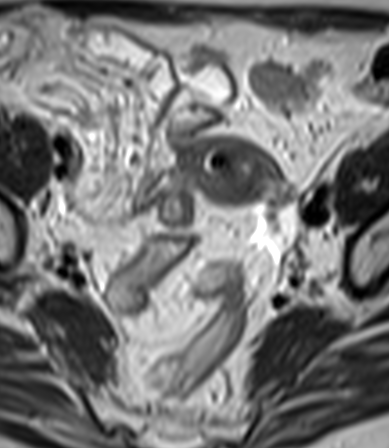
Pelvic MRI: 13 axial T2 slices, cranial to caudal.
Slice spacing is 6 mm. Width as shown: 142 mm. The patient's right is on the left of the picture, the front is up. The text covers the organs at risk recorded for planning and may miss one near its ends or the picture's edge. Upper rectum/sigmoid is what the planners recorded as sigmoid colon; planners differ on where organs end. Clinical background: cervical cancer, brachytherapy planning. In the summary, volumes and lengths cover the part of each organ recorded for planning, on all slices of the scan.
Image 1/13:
Organs at risk on this slice: the upper rectum/sigmoid colon. The upper rectum/sigmoid colon appears as two separate parts on this slice.
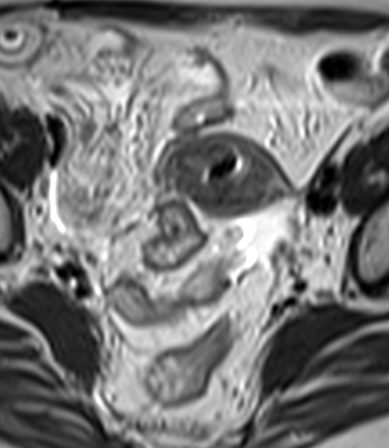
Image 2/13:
This slice includes the upper rectum/sigmoid colon. This slice cuts the upper rectum/sigmoid colon in three places.
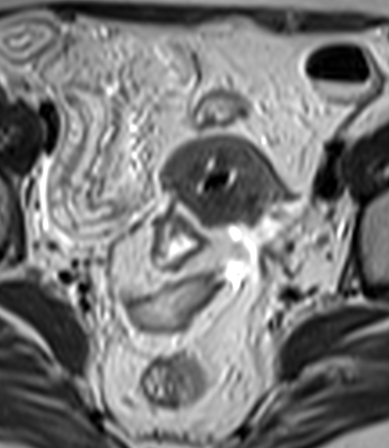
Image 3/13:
This slice includes the upper rectum/sigmoid colon. This slice cuts the upper rectum/sigmoid colon in two places.
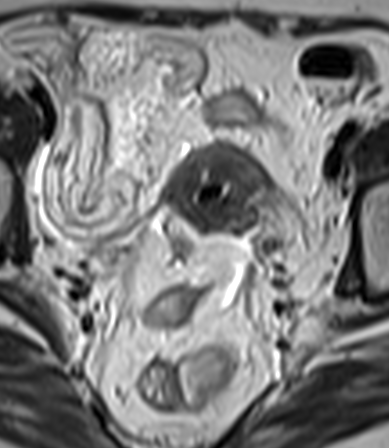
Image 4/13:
This slice includes the upper rectum/sigmoid colon. The upper rectum/sigmoid colon appears as two separate parts on this slice.
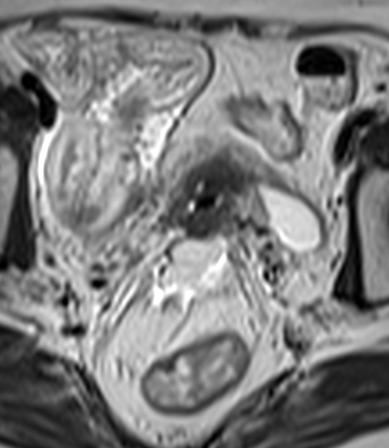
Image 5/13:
This slice includes the urinary bladder and the rectum. The urinary bladder measures 24 x 26 mm (width x depth). The rectum measures 38 x 29 mm (width x depth).
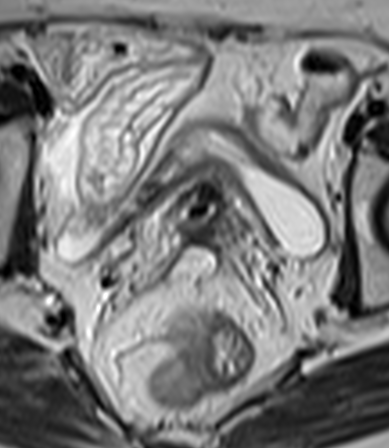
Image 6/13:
This slice includes the urinary bladder and the rectum.
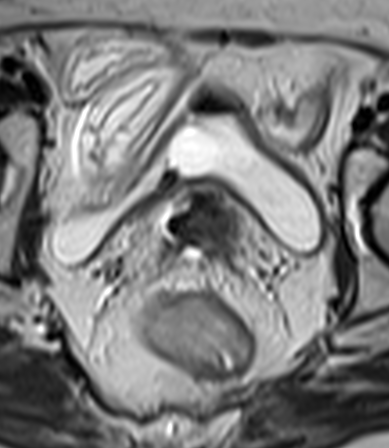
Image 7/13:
This slice includes the urinary bladder and the rectum. The rectum is 39 x 34 mm in width and depth here. A gap of 29 mm separates the urinary bladder from the rectum on this image.
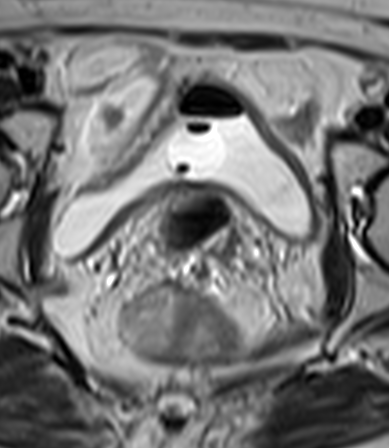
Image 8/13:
This slice includes the urinary bladder and the rectum. The rectum measures 39 x 30 mm (width x depth).
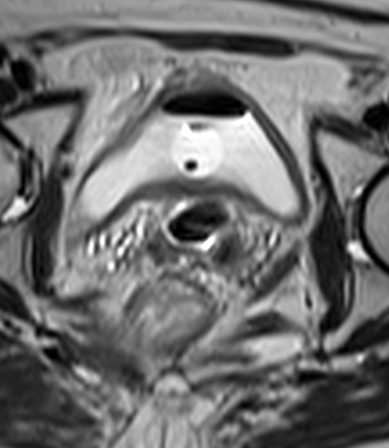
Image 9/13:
This slice includes the urinary bladder and the rectum. The rectum is 29 x 26 mm in width and depth here. The urinary bladder and the rectum lie 28 mm apart at their closest.
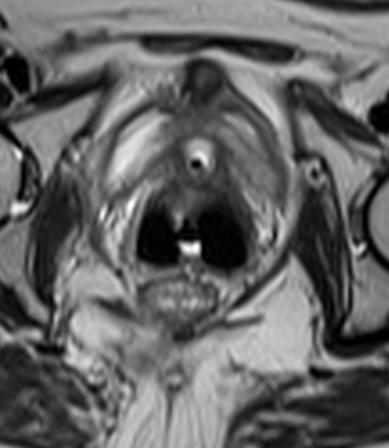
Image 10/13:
This slice includes the urinary bladder and the rectum. The rectum measures 28 x 20 mm (width x depth). A gap of 32 mm separates the urinary bladder from the rectum on this image.
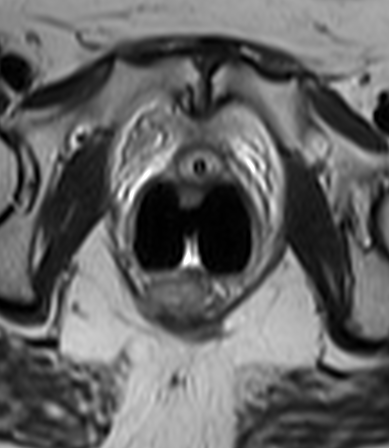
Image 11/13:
This slice includes the rectum. The rectum measures 24 x 13 mm (width x depth).
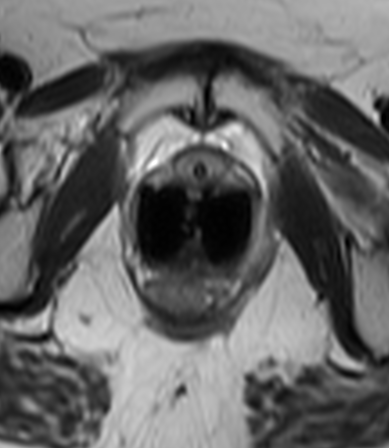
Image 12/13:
Organs at risk on this slice: the rectum. The rectum is 34 x 14 mm in width and depth here.
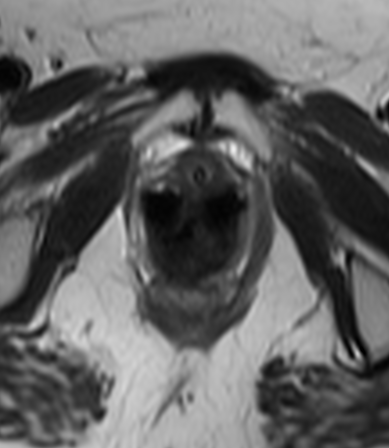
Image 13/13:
Organs at risk on this slice: the rectum.
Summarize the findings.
- The urinary bladder takes up about 63 mL and is 3.6 cm tall as recorded.
- Rectum, recorded part: about 35 mL over 5.7 cm.
- The recorded part of the upper rectum/sigmoid colon is 2.1 cm tall, about 21 mL.
- The rectum is deepest on image 6 (35 mm front to back).